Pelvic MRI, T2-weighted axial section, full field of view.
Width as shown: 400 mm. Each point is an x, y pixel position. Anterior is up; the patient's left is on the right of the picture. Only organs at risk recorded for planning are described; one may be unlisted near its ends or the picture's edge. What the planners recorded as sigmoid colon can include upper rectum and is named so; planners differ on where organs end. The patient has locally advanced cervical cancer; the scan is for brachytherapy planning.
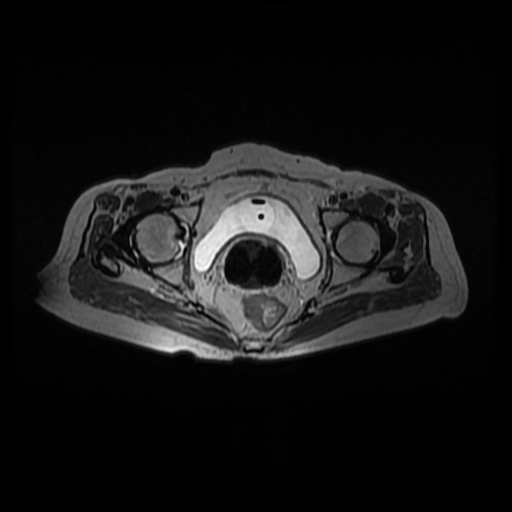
The slice passes about 0.5 cm above the center of the femoral heads. This slice includes the urinary bladder, the rectum and both femoral heads. The rectum is 34 x 30 mm in width and depth here. A gap of 22 mm separates the urinary bladder from the rectum on this image.
Urinary bladder: (260, 213).
Rectum: (264, 312).
The right femoral head is seen at (156, 235).
Left femoral head: (357, 241).